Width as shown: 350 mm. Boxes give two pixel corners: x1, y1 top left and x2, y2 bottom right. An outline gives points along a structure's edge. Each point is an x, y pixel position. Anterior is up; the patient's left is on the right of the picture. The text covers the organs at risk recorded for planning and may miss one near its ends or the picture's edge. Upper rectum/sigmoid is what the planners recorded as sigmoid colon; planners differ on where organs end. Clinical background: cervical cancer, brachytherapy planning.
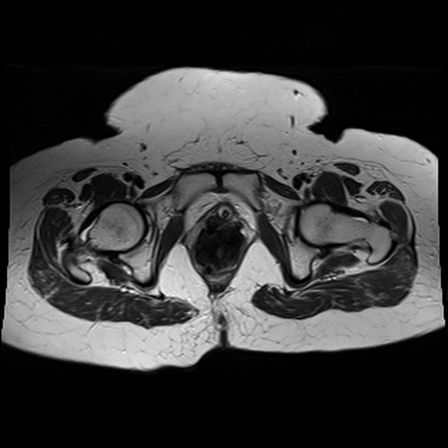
MRI of the female pelvis, axial T2-weighted image.
This image is taken about 1 cm below the center of the femoral heads. Organs at risk on this image: the right femoral head.
The right femoral head is seen at outline 116,203 125,203 135,209 142,220 142,235 133,245 123,249 97,249 90,242 90,230 100,214.